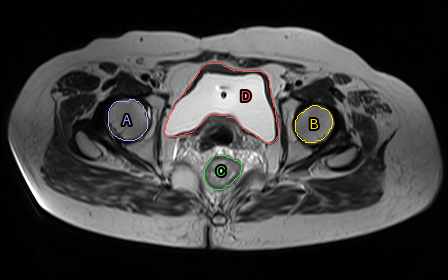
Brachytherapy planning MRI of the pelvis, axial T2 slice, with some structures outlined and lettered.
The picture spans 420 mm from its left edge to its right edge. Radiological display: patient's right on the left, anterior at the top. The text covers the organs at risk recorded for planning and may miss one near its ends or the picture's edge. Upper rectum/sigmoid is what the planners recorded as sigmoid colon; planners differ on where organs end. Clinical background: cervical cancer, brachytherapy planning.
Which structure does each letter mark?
A: right femoral head
B: left femoral head
C: rectum
D: urinary bladder
This image is taken near the center of the femoral heads.